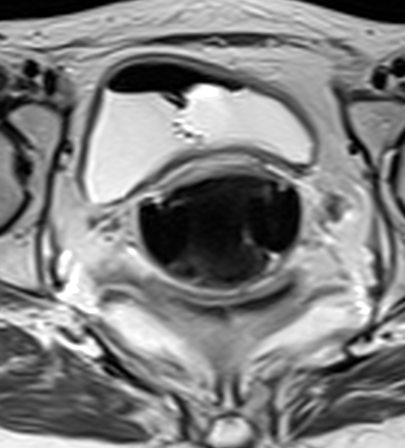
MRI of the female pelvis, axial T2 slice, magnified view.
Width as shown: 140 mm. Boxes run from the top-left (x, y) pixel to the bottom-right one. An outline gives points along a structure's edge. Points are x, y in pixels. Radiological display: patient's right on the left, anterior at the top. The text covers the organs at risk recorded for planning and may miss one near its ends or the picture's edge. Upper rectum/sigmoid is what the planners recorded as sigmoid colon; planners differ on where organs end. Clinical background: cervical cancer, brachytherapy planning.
The urinary bladder measures 8.2 x 5.2 cm (width x depth). The rectum measures 6.2 x 3.5 cm (width x depth). A gap of 28 mm separates the urinary bladder from the rectum on this image.
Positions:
- Urinary bladder: box (78, 54) to (315, 202)
- Rectum: outline 302,267 311,270 314,275 314,296 305,311 261,338 231,365 210,359 171,329 138,290 141,281 153,278 174,293 204,302 219,302 234,296 264,293 287,281